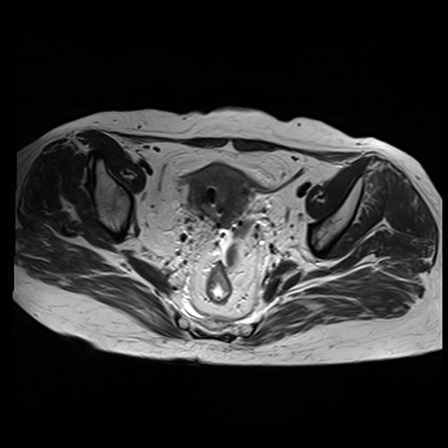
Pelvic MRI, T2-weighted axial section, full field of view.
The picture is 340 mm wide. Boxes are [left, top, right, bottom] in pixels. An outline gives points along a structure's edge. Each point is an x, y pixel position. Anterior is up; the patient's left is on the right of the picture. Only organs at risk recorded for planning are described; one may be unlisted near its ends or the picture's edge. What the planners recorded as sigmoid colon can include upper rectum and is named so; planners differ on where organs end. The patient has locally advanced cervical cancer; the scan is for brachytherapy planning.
The slice passes about 3 cm above the center of the femoral heads.
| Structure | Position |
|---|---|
| upper rectum/sigmoid colon | outline 245,221 248,221 251,226 238,241 237,256 228,266 223,269 230,283 230,296 224,303 216,303 207,294 210,272 220,261 227,258 227,247 231,242 233,234 |